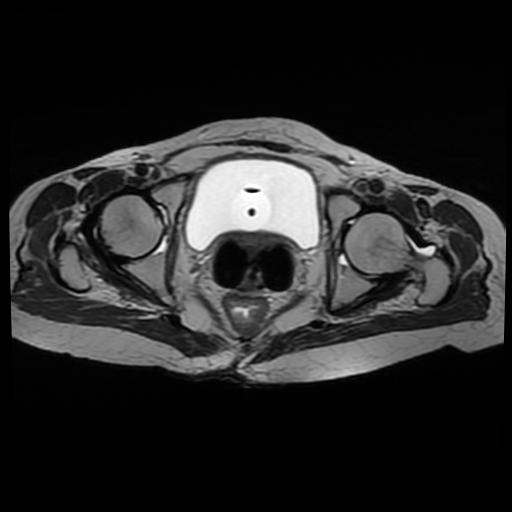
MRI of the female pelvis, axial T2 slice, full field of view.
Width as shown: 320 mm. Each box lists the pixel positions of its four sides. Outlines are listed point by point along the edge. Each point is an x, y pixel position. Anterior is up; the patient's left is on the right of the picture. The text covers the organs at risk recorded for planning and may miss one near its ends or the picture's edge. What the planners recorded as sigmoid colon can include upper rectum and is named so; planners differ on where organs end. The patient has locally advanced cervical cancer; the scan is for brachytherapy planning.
The slice passes near the widest part of the femoral heads. Organs at risk on this slice: the urinary bladder, the rectum and the right femoral head. The urinary bladder measures 87 x 62 mm (width x depth). A gap of 31 mm separates the urinary bladder from the rectum on this image.
[{"name": "urinary bladder", "at": "box left=184, top=152, right=322, bottom=251"}, {"name": "rectum", "at": "box left=223, top=292, right=268, bottom=335"}, {"name": "right femoral head", "at": "box left=100, top=195, right=160, bottom=256"}]